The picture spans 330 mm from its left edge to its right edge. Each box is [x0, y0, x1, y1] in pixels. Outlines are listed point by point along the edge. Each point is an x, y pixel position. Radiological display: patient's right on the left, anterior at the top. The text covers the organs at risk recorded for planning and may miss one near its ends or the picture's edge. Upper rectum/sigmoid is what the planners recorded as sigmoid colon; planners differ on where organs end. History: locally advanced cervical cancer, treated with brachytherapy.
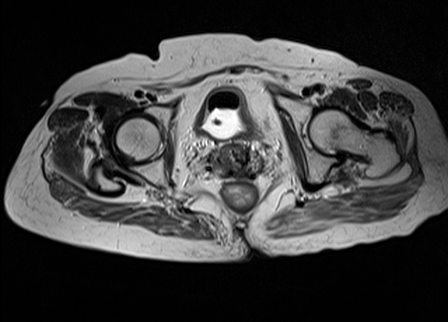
MRI of the female pelvis, axial T2-weighted image.
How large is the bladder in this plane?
The urinary bladder is 52 x 39 mm in width and depth on this image.
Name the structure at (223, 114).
Urinary bladder.
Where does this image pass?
This image is taken about 1 cm caudal to the center of the femoral heads.
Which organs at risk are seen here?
This slice includes the urinary bladder, the rectum and the right femoral head.
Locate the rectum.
Box [221, 181, 255, 210].
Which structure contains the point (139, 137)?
Right femoral head.